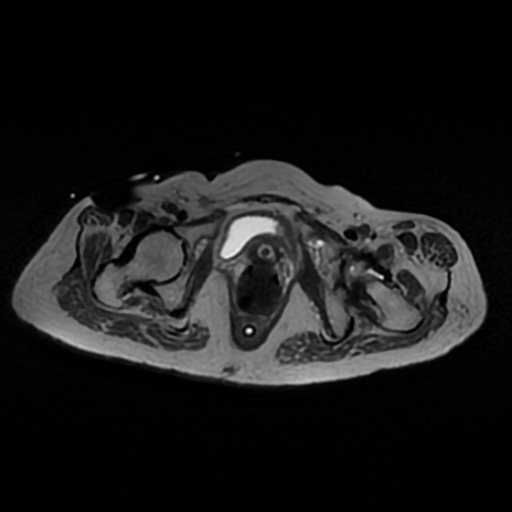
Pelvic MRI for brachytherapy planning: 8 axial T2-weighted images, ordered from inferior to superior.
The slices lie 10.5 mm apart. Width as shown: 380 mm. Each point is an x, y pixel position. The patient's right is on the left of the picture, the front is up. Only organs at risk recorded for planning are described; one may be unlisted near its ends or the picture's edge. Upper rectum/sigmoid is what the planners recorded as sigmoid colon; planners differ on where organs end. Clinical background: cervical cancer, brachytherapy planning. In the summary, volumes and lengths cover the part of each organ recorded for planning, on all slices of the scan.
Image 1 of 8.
The slice passes about 2 cm below the center of the femoral heads. Points: bladder (241, 229), rectum (250, 331).
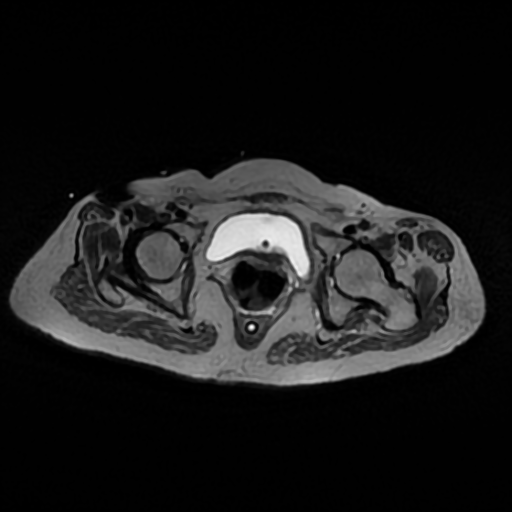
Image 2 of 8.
Level: about 0.5 cm caudal to the center of the femoral heads. Points: bladder (256, 232), rectum (252, 325), right femoral head (158, 255). The bladder measures 8.1 x 5.3 cm (width x depth).
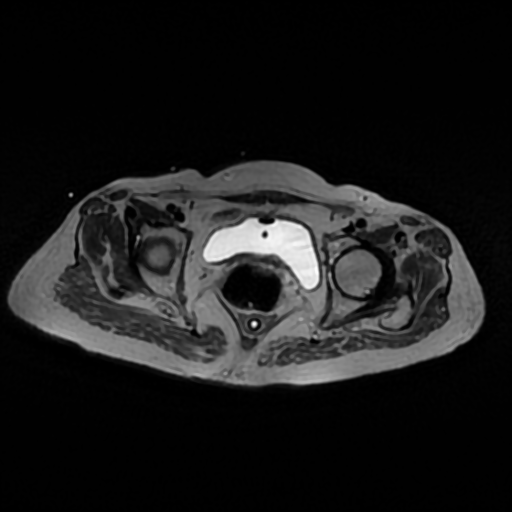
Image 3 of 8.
The slice passes near the widest part of the femoral heads. Points: bladder (291, 242), rectum (253, 323), right femoral head (157, 256), left femoral head (356, 273). A gap of 29 mm separates the bladder from the rectum on this image.
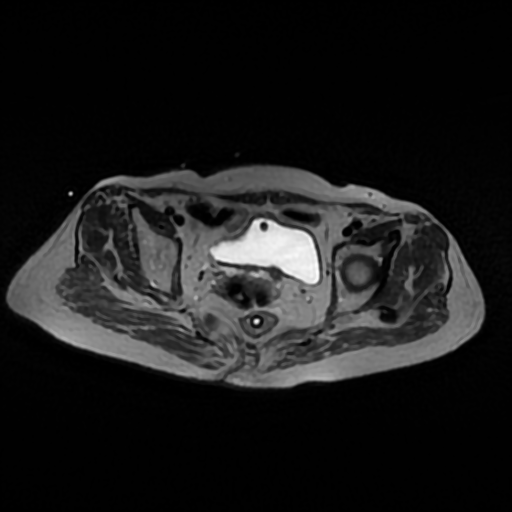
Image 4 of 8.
Level: about 1.5 cm above the center of the femoral heads. Points: bladder (267, 243), rectum (255, 324), left femoral head (358, 272). The bladder measures 8.4 x 5.5 cm (width x depth). The rectum is 2.7 x 2.0 cm in width and depth here.
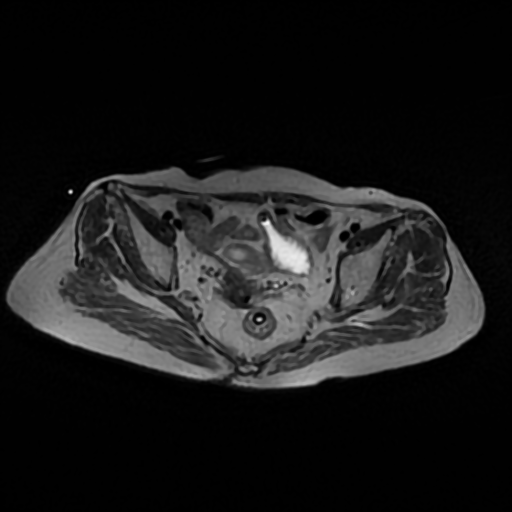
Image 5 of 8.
This image is taken about 2.5 cm above the center of the femoral heads. Points: bladder (289, 254), rectum (259, 322).
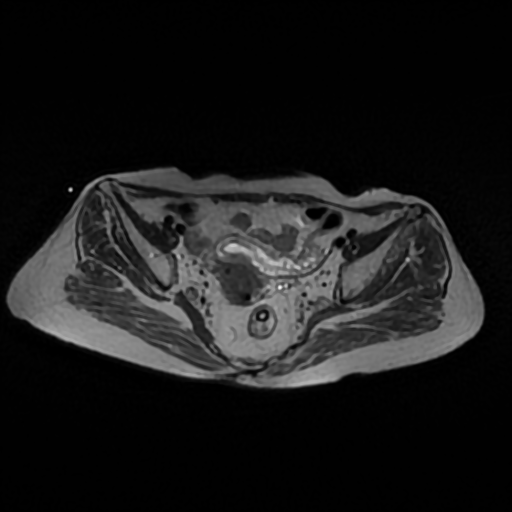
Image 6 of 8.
The slice passes about 3.5 cm cranial to the center of the femoral heads. Points: rectum (264, 319).
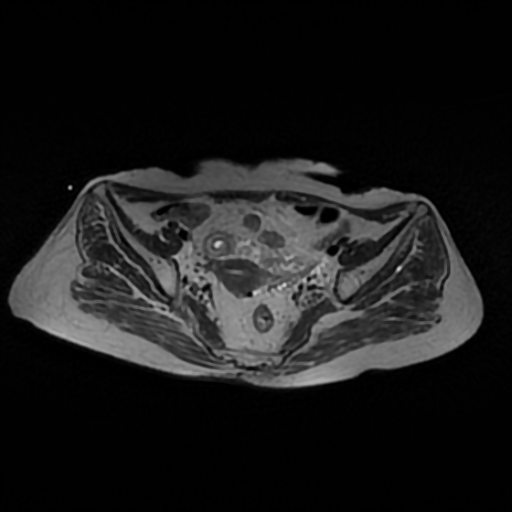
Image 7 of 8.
This image is taken about 4.5 cm cranial to the center of the femoral heads. Points: rectum (263, 320).
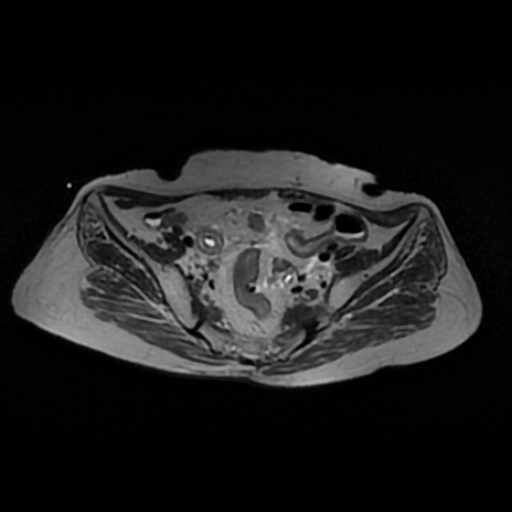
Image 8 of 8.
This image is taken about 5.5 cm above the center of the femoral heads. Points: upper rectum/sigmoid colon (246, 270).
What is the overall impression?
- The bladder takes up about 108 mL and is 5.6 cm tall as recorded.
- The recorded part of the rectum is 7.0 cm tall, about 24 mL.
- The recorded part of the upper rectum/sigmoid colon is 1.4 cm tall, about 10 mL.
- The rectum is deepest on image 6 (24 mm front to back).
- The femoral heads are widest near image 3.